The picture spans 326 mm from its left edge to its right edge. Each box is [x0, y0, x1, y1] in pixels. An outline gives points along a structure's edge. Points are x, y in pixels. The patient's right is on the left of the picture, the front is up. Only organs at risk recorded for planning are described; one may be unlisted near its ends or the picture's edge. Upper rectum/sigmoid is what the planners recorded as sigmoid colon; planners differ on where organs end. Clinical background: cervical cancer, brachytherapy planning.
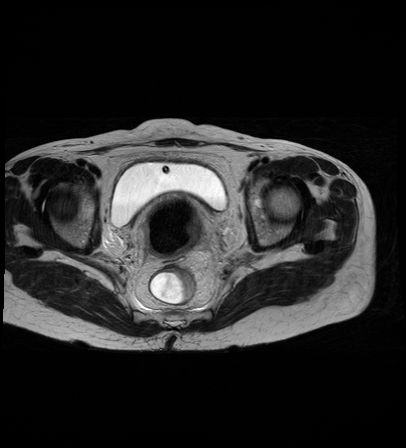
MRI of the female pelvis, axial T2-weighted image.
This image is taken about 1.5 cm cranial to the center of the femoral heads. A gap of 46 mm separates the bladder from the rectum on this image.
[{"name": "bladder", "at": "outline 154,158 194,159 209,164 219,173 227,187 227,206 218,210 192,194 165,193 150,199 123,226 113,226 110,223 110,199 116,177 135,160"}, {"name": "rectum", "at": "outline 168,264 176,264 188,270 195,278 194,293 184,302 163,302 148,287 148,280"}, {"name": "right femoral head", "at": "outline 64,193 67,193 75,200 75,212 69,217 58,218 51,212 51,203 58,194"}, {"name": "left femoral head", "at": "outline 282,185 294,188 300,195 299,210 289,219 276,219 267,207 268,193 276,186"}]